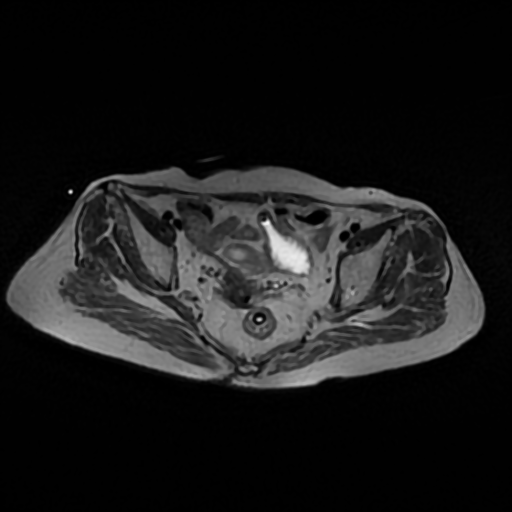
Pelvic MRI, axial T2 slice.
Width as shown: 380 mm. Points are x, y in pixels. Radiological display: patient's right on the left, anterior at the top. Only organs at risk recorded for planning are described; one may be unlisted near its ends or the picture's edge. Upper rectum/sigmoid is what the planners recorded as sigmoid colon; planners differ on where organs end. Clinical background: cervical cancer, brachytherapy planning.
Level: about 2.5 cm cranial to the center of the femoral heads. Organs at risk on this slice: the urinary bladder and the rectum. The urinary bladder is 42 x 50 mm in width and depth on this image. The rectum measures 24 x 24 mm (width x depth).
The urinary bladder lies at (289, 254).
The rectum is seen at (259, 322).